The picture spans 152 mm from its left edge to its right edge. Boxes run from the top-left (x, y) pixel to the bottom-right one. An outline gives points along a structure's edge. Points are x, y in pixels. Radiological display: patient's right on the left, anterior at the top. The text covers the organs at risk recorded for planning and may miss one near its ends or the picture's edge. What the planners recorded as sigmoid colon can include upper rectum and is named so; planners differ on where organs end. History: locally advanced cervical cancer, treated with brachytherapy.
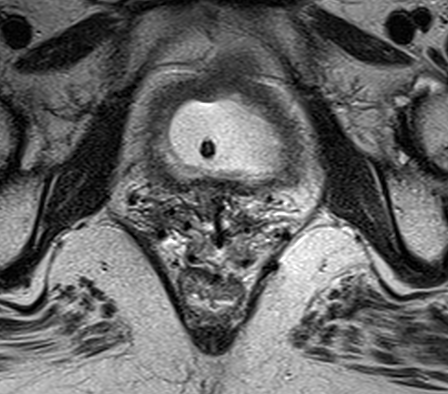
Pelvic MRI, axial T2 slice.
The bladder measures 50 x 48 mm (width x depth). The rectum measures 22 x 18 mm (width x depth).
On this image:
- Bladder: box (149, 48) to (295, 187)
- Rectum: box (178, 267) to (242, 317)